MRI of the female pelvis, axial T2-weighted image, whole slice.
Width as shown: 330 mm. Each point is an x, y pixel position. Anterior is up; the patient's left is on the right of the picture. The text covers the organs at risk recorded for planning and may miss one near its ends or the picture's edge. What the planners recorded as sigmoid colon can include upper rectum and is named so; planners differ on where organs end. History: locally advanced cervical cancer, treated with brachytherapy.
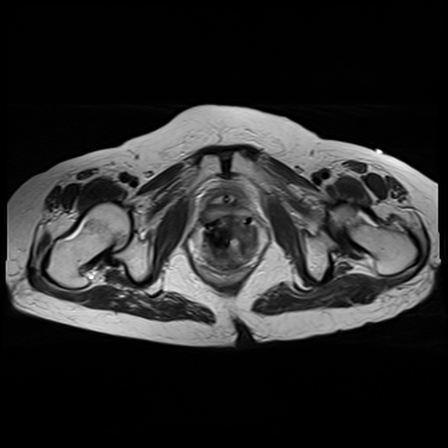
Level: about 2 cm below the center of the femoral heads. Organs at risk on this image: the rectum. The rectum is 37 x 13 mm in width and depth here.
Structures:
- Rectum: (221, 277)